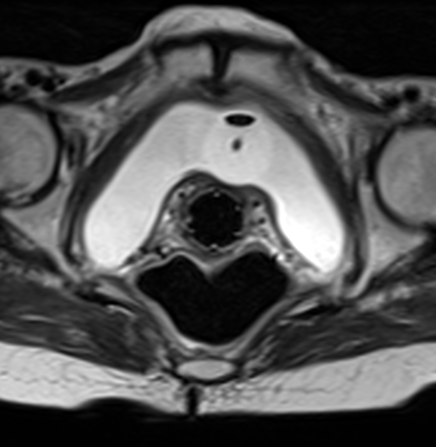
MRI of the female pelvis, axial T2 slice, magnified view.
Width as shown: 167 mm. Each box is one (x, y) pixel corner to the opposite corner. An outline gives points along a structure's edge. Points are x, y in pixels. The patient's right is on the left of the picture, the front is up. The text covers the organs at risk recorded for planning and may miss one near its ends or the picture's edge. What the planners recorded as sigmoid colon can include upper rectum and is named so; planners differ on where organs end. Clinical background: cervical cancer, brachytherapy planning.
The urinary bladder is 115 x 78 mm in width and depth on this image.
Positions:
- Urinary bladder: box (61, 73) to (360, 277)
- Rectum: box (129, 242) to (299, 355)